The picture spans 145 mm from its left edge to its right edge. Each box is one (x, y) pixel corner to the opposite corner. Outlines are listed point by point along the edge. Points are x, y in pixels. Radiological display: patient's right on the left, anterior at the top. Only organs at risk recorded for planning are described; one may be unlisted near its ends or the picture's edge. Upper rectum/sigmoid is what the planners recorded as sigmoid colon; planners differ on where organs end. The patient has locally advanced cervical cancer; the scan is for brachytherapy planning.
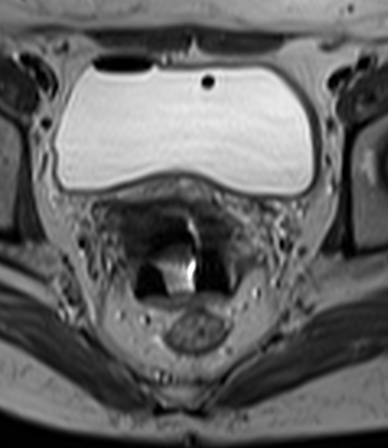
Pelvic MRI, axial T2-weighted image, close-up.
Organs at risk on this slice: the urinary bladder and the rectum. The urinary bladder is 10.0 x 5.5 cm in width and depth on this image. The rectum measures 2.4 x 1.8 cm (width x depth).
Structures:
- Urinary bladder: outline 102,53 157,56 177,69 216,63 274,66 314,109 314,180 301,193 284,196 229,190 187,170 128,180 115,190 66,187 56,177 53,131 73,82
- Rectum: outline 193,307 216,314 226,323 226,336 209,353 183,353 164,340 164,333